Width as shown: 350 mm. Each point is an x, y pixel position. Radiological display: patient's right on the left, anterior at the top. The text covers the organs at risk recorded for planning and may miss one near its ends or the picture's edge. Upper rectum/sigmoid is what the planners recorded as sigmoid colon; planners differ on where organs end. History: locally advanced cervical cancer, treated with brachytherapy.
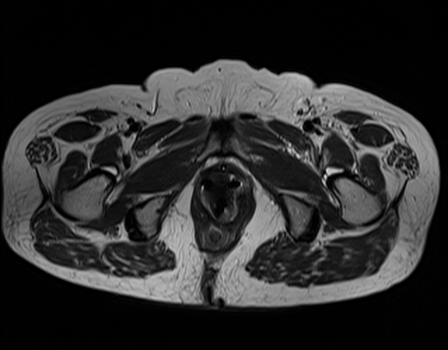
MRI of the female pelvis, axial T2 slice, whole slice.
Level: about 2.5 cm caudal to the center of the femoral heads. The rectum measures 3.0 x 2.3 cm (width x depth).
The rectum lies at (212, 237).